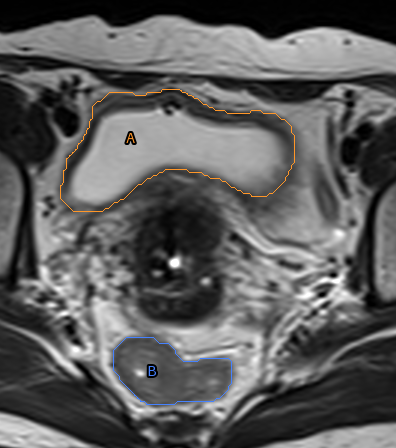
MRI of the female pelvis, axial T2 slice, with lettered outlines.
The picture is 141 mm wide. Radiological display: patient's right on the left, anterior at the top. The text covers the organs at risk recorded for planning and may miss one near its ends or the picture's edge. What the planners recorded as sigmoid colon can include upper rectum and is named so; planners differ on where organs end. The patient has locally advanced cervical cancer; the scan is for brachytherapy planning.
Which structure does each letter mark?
A: bladder
B: rectum